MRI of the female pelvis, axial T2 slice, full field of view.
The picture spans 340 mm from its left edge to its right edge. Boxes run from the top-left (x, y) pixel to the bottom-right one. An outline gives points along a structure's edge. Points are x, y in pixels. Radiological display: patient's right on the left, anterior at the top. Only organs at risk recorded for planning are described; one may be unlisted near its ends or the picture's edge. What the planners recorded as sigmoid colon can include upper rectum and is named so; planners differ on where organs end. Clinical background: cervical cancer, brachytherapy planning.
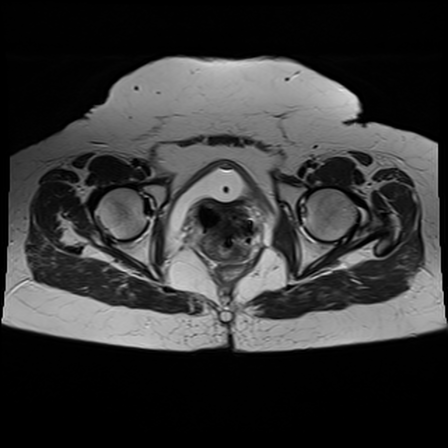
The slice passes near the center of the femoral heads. Organs at risk on this image: the bladder, the rectum and both femoral heads. The bladder measures 81 x 61 mm (width x depth). The rectum is 24 x 15 mm in width and depth here. The bladder and the rectum lie 39 mm apart at their closest.
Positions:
- Bladder: outline 220,158 230,158 245,168 255,179 273,212 269,214 248,195 242,195 231,200 217,200 212,196 205,196 189,209 179,234 172,237 168,233 168,217 174,205 174,196 206,164
- Rectum: box (216, 263) to (247, 282)
- Right femoral head: box (97, 189) to (145, 238)
- Left femoral head: box (304, 189) to (355, 240)